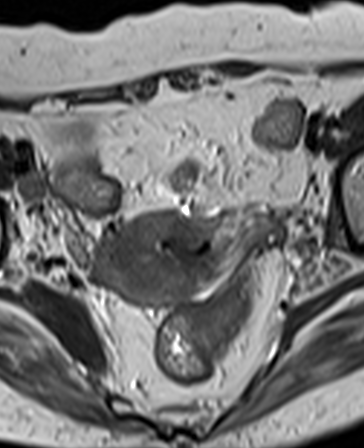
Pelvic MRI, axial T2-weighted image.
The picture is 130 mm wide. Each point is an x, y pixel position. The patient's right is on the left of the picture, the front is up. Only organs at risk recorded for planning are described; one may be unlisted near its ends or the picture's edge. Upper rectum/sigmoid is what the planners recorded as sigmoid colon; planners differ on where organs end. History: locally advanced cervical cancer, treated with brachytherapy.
Organs at risk on this image: the upper rectum/sigmoid colon.
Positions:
- Upper rectum/sigmoid colon: (189, 345)